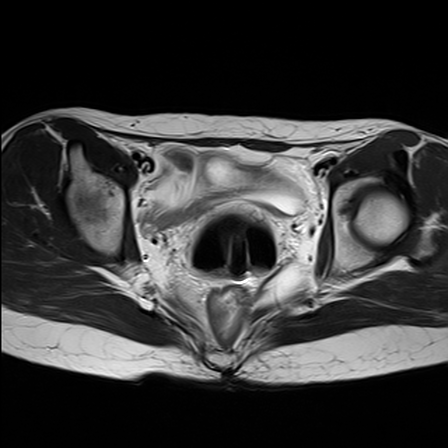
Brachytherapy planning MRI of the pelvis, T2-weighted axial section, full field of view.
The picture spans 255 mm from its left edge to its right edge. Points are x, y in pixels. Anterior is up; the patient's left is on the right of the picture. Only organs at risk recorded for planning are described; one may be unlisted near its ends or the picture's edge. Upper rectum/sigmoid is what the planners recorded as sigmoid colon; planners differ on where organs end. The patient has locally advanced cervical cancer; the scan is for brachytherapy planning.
The slice passes about 1.5 cm cranial to the center of the femoral heads. Organs at risk on this slice: the urinary bladder, the rectum and the left femoral head. The urinary bladder measures 5.8 x 2.3 cm (width x depth). The rectum is 2.5 x 3.6 cm in width and depth here. The urinary bladder and the rectum lie 55 mm apart at their closest.
On this image:
- Urinary bladder: (220, 170)
- Rectum: (227, 308)
- Left femoral head: (381, 219)